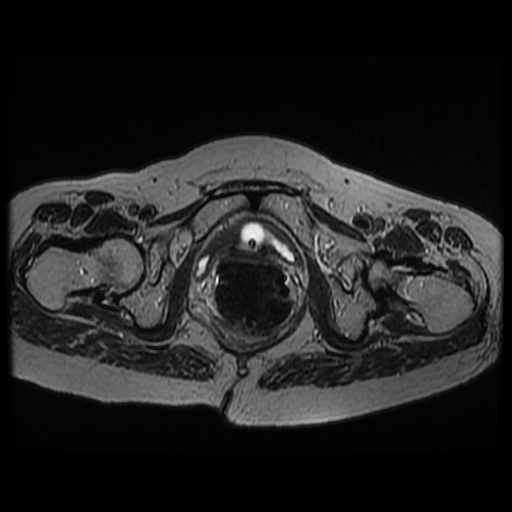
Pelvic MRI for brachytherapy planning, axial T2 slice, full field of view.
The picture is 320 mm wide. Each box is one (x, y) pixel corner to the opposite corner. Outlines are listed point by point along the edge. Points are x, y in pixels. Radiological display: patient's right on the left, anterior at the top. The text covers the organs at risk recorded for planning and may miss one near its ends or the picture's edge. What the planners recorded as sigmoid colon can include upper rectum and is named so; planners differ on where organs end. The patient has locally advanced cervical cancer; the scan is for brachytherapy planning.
This image is taken about 2 cm below the center of the femoral heads. This slice includes the bladder and the rectum.
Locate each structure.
The bladder is seen at outline 243,215 273,222 299,248 304,256 302,265 293,267 270,249 252,253 229,250 203,278 196,278 197,259 209,241 222,227.
The rectum is seen at outline 216,317 223,319 232,329 237,331 259,332 266,330 269,332 270,338 263,343 237,343 230,341 224,338 213,327 212,321.